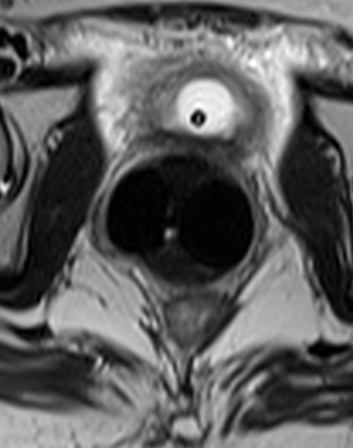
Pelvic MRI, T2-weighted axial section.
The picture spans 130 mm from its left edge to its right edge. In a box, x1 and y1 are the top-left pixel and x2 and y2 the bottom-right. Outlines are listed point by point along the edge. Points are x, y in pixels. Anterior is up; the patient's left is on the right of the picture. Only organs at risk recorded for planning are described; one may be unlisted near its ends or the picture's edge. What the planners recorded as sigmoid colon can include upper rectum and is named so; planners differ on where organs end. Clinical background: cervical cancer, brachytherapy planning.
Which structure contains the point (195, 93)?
Urinary bladder.
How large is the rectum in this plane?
The rectum measures 21 x 20 mm (width x depth).
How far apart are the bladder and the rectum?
The urinary bladder and the rectum lie 59 mm apart at their closest.
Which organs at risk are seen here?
Organs at risk on this slice: the urinary bladder and the rectum.
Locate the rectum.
Outline 192,294 212,294 219,310 195,344 178,344 168,331 164,307.